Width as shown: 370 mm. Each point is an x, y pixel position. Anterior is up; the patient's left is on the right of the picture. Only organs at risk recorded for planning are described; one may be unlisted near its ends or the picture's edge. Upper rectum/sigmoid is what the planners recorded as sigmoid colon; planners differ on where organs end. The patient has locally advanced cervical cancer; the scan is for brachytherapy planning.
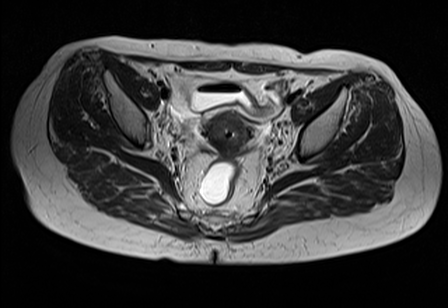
Pelvic MRI, T2-weighted axial section, full field of view.
Level: about 4 cm above the center of the femoral heads. Organs at risk on this image: the rectum. The rectum measures 3.2 x 3.9 cm (width x depth).
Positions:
- Rectum: (216, 188)